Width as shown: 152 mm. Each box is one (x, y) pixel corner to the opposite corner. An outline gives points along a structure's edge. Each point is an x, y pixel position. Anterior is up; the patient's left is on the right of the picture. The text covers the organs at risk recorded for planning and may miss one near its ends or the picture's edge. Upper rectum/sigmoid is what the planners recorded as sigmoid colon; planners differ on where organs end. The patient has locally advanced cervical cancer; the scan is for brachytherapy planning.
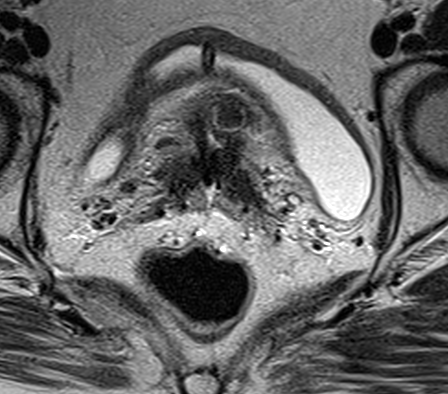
Brachytherapy planning MRI of the pelvis, axial T2-weighted image, magnified view.
The rectum is 41 x 33 mm in width and depth here.
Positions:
- Urinary bladder: outline 197,26 218,26 265,48 346,107 370,153 370,197 357,221 332,221 295,166 275,114 249,89 227,81 197,83 162,100 124,170 103,183 81,183 80,168 140,63 160,43
- Rectum: outline 197,241 247,265 252,273 251,291 238,317 208,337 192,333 135,271 138,256 153,247 183,249